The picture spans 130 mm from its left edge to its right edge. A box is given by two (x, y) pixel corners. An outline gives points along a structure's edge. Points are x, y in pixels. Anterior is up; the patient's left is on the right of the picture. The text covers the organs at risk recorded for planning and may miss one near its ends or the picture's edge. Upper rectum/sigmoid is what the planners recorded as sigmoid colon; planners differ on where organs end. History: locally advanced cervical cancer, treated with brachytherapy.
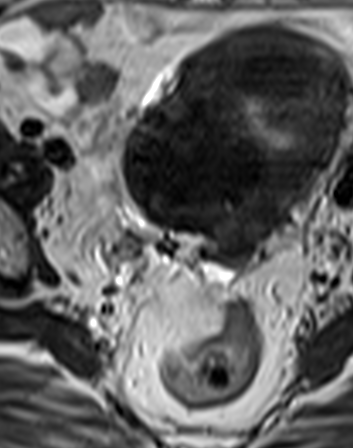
Pelvic MRI, axial T2-weighted image, cropped.
The rectum is 38 x 39 mm in width and depth here.
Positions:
- Rectum: outline (232, 304) (246, 304) (260, 321) (260, 368) (232, 406) (192, 406) (168, 389) (161, 358) (171, 348) (198, 348) (219, 334)